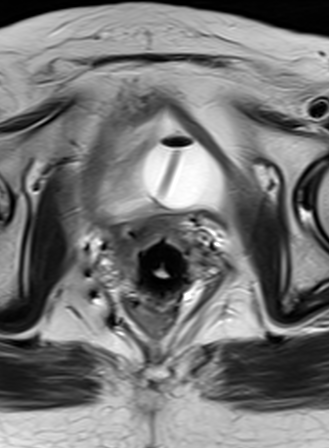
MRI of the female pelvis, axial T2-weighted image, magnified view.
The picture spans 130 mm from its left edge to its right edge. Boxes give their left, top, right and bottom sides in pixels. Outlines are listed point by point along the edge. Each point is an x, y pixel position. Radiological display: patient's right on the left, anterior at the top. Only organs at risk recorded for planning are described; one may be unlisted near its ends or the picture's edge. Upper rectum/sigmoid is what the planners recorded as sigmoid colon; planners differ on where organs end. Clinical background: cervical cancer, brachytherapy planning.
Organs at risk on this slice: the bladder and the rectum. The bladder and the rectum lie 29 mm apart at their closest.
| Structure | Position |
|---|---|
| bladder | outline (145, 95) (178, 104) (225, 154) (231, 169) (227, 220) (182, 211) (107, 223) (89, 211) (84, 187) (98, 140) (116, 111) |
| rectum | outline (129, 298) (156, 312) (162, 312) (173, 305) (176, 307) (178, 314) (163, 334) (153, 336) (129, 318) (124, 307) (125, 299) |